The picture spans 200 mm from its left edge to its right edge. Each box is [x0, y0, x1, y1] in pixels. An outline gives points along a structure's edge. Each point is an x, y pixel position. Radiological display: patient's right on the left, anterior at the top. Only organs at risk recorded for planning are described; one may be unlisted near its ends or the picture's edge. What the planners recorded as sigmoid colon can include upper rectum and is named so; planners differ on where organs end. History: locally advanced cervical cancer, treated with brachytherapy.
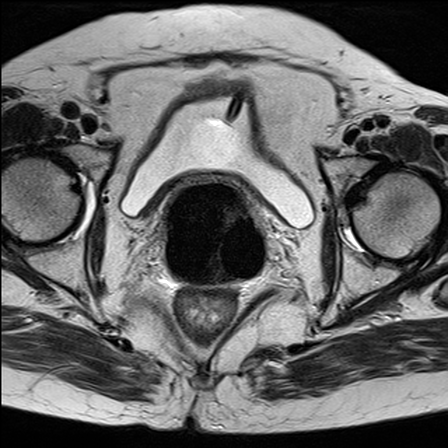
MRI of the female pelvis, axial T2-weighted image, full field of view.
The slice passes near the widest part of the femoral heads. The bladder measures 88 x 68 mm (width x depth). The rectum is 30 x 28 mm in width and depth here. A gap of 36 mm separates the bladder from the rectum on this image. On this section the femoral heads are 39 mm (right) and 42 mm (left) across.
Positions:
- Bladder: outline 210,76 248,84 265,146 310,192 314,216 308,226 290,226 244,179 196,170 172,179 140,217 119,214 130,167 157,122 188,84
- Rectum: box [174, 286, 240, 348]
- Right femoral head: box [0, 158, 77, 240]
- Left femoral head: box [353, 172, 441, 257]